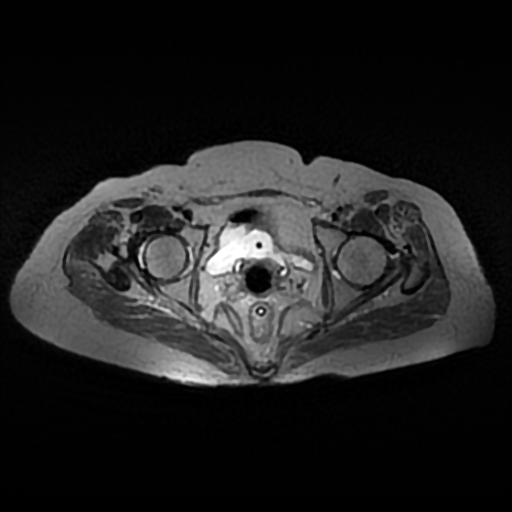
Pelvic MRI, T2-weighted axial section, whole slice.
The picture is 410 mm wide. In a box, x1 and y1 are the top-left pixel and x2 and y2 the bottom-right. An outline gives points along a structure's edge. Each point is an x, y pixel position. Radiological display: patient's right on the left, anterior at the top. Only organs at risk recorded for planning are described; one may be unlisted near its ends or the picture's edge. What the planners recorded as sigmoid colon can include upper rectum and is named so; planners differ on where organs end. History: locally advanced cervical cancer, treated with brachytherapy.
The slice passes near the widest part of the femoral heads. The urinary bladder is 91 x 56 mm in width and depth on this image.
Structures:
- Urinary bladder: box x1=203 y1=207 x2=316 y2=276
- Rectum: box x1=249 y1=302 x2=272 y2=341
- Right femoral head: box x1=146 y1=235 x2=184 y2=278
- Left femoral head: box x1=335 y1=236 x2=386 y2=285